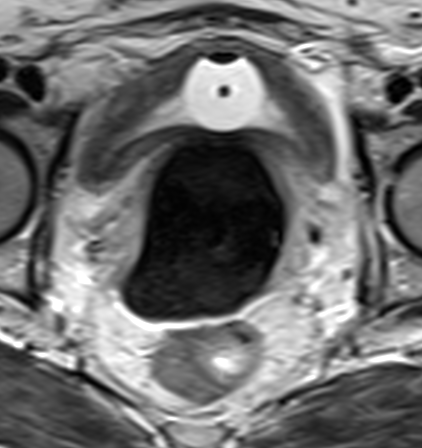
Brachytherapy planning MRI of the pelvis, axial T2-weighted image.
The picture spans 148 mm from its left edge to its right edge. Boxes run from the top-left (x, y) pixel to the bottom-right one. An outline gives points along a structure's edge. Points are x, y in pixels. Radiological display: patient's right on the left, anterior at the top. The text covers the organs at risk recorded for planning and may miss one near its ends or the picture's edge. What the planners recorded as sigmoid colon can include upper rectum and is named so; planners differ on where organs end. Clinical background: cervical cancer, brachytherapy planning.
Organs at risk on this image: the urinary bladder and the rectum.
Urinary bladder: outline 201,36 245,36 283,54 309,77 336,142 330,177 307,177 277,133 180,127 110,177 83,180 80,154 116,92.
The rectum occupies outline 230,318 257,324 262,336 262,354 242,383 215,401 189,401 154,383 151,348 168,327.